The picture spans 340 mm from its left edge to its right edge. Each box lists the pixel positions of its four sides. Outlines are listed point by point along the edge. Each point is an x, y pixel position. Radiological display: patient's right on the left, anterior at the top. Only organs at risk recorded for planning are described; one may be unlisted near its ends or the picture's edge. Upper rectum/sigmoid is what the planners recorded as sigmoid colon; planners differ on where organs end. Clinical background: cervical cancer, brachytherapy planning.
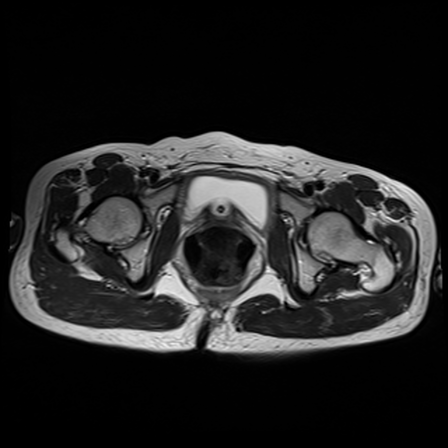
Pelvic MRI for brachytherapy planning, axial T2-weighted image, whole slice.
The slice passes about 1.5 cm caudal to the center of the femoral heads. This slice includes the bladder and the rectum. The rectum is 32 x 11 mm in width and depth here.
[{"name": "bladder", "at": "outline (205, 171) (230, 171) (266, 181) (269, 213) (263, 228) (256, 228) (235, 207) (230, 214) (216, 216) (206, 206) (189, 221) (184, 221) (181, 210) (189, 184) (195, 175)"}, {"name": "rectum", "at": "outline (237, 287) (240, 289) (240, 291) (237, 294) (230, 298) (224, 298) (223, 300) (213, 300) (199, 294) (199, 291) (200, 290) (203, 290) (205, 291) (230, 291) (231, 290) (234, 290)"}]